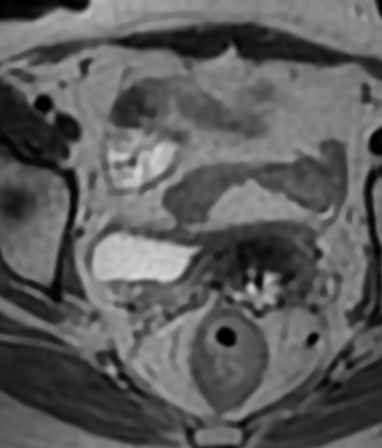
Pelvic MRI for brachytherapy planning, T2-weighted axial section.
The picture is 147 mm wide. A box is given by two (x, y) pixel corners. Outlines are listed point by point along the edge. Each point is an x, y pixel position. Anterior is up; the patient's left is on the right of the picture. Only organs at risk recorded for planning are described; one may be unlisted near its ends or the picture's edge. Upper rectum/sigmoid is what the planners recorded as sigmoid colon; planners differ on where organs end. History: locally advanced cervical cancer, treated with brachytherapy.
Organs at risk on this slice: the bladder and the rectum. The bladder is 49 x 24 mm in width and depth on this image. The rectum is 29 x 39 mm in width and depth here. A gap of 18 mm separates the bladder from the rectum on this image.
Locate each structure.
The bladder lies at outline (113, 223) (131, 227) (137, 233) (206, 239) (212, 245) (212, 253) (178, 282) (106, 282) (88, 269) (86, 249).
Rectum: outline (223, 308) (233, 310) (263, 335) (265, 359) (251, 385) (223, 408) (216, 408) (194, 379) (192, 357) (202, 326).